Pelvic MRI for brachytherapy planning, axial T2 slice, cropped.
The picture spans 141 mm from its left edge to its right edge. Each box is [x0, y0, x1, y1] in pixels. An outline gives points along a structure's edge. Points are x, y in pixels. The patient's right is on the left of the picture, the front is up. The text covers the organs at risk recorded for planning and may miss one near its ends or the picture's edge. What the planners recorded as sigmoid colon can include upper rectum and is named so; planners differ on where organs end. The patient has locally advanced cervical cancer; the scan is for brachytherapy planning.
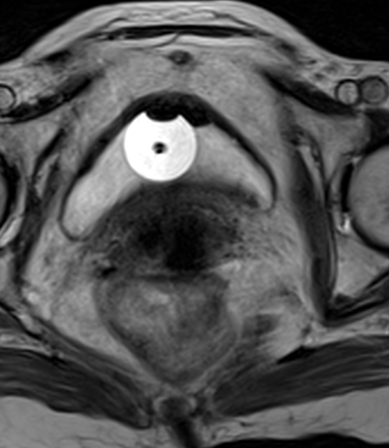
The urinary bladder is 77 x 54 mm in width and depth on this image. The rectum is 45 x 36 mm in width and depth here. A gap of 22 mm separates the urinary bladder from the rectum on this image.
Urinary bladder: outline 152,91 186,91 215,107 271,177 271,204 256,206 206,181 179,181 143,192 82,237 66,235 64,206 84,156 122,109.
The rectum lies at outline 143,278 208,278 222,283 235,316 235,339 228,350 179,375 159,371 150,355 113,323 116,292.